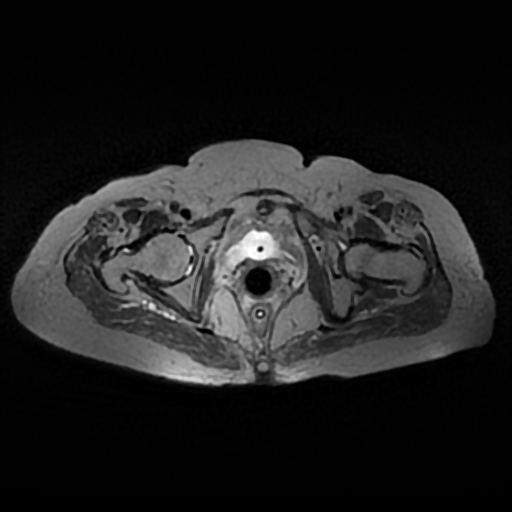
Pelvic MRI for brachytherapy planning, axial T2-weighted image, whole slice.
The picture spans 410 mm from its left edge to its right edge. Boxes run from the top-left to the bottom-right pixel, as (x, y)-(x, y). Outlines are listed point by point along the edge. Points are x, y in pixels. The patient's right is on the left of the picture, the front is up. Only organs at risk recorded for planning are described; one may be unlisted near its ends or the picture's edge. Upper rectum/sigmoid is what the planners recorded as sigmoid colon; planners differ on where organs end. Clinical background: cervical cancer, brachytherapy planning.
Level: about 1 cm caudal to the center of the femoral heads. The rectum measures 1.9 x 2.8 cm (width x depth).
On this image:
- Urinary bladder: outline (247, 213) (272, 223) (290, 224) (293, 232) (289, 237) (301, 251) (302, 261) (293, 263) (283, 259) (250, 258) (236, 272) (229, 272) (221, 261) (221, 255) (229, 241) (234, 221)
- Rectum: outline (262, 302) (269, 303) (270, 310) (265, 322) (264, 333) (263, 335) (259, 336) (257, 335) (254, 328) (248, 322) (247, 314) (251, 307) (257, 303) (259, 304)